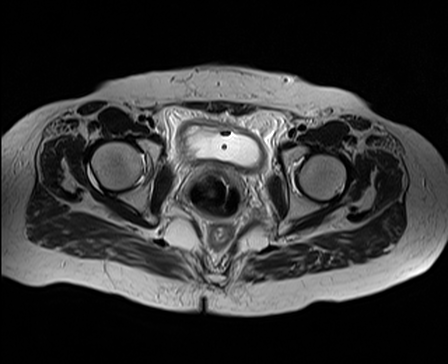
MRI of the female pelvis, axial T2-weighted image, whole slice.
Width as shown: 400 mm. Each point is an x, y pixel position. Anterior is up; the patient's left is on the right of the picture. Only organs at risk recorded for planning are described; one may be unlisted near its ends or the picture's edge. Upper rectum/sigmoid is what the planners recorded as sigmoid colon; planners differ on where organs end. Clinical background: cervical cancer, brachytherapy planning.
Level: about 0.5 cm cranial to the center of the femoral heads. The bladder is 7.9 x 4.8 cm in width and depth on this image. The rectum is 2.5 x 2.5 cm in width and depth here. The bladder and the rectum lie 49 mm apart at their closest.
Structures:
- Bladder: (198, 140)
- Rectum: (219, 235)
- Right femoral head: (116, 164)
- Left femoral head: (322, 177)